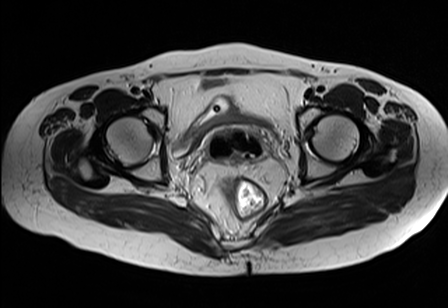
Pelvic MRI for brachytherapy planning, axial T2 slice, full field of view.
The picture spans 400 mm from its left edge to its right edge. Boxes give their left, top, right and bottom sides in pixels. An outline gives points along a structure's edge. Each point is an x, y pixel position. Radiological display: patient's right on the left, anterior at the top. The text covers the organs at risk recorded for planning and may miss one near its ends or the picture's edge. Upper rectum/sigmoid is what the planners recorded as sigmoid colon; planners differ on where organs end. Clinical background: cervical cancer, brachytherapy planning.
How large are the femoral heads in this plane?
In this plane the right femoral head is 44 mm across and the left 44 mm.
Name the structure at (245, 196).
Rectum.
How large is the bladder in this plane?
The urinary bladder is 102 x 58 mm in width and depth on this image.
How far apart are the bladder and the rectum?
A gap of 34 mm separates the urinary bladder from the rectum on this image.
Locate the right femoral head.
Box left=108, top=116, right=152, bottom=163.
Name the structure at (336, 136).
Left femoral head.